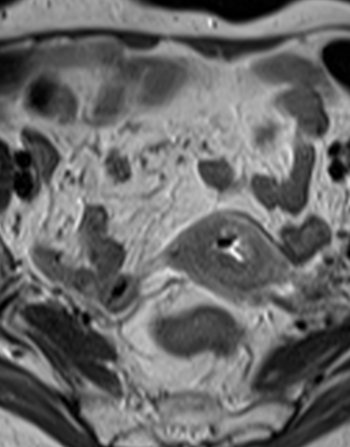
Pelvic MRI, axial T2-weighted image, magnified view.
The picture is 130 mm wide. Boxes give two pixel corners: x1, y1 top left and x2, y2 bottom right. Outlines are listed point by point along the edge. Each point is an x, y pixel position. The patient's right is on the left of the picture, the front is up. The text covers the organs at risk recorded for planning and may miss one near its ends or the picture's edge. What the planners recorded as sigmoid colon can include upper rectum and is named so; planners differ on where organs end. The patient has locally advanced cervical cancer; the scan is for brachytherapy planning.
The upper rectum/sigmoid is seen across the midline.
The upper rectum/sigmoid is seen at outline 210,307 221,310 235,327 235,343 229,349 179,349 160,335 160,324 165,318 182,318.